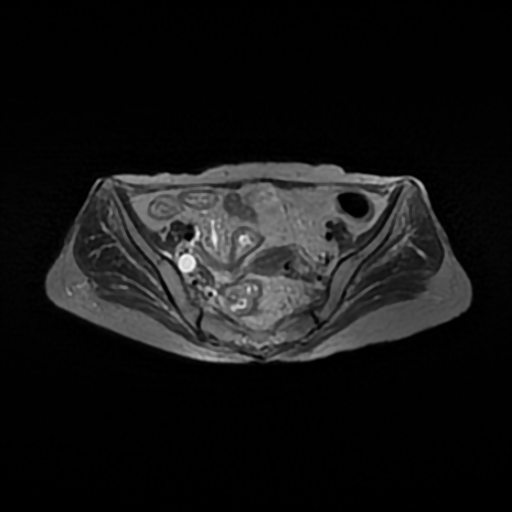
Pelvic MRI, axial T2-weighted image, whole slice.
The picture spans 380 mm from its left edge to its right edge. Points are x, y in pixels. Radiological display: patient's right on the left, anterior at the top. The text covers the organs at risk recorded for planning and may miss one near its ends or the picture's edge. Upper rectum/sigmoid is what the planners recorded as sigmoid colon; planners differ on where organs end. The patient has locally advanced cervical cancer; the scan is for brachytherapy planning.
Level: about 5 cm above the center of the femoral heads. Organs at risk on this image: the upper rectum/sigmoid colon. The upper rectum/sigmoid colon lies to the patient's right of the midline.
The upper rectum/sigmoid colon is seen at (244, 295).